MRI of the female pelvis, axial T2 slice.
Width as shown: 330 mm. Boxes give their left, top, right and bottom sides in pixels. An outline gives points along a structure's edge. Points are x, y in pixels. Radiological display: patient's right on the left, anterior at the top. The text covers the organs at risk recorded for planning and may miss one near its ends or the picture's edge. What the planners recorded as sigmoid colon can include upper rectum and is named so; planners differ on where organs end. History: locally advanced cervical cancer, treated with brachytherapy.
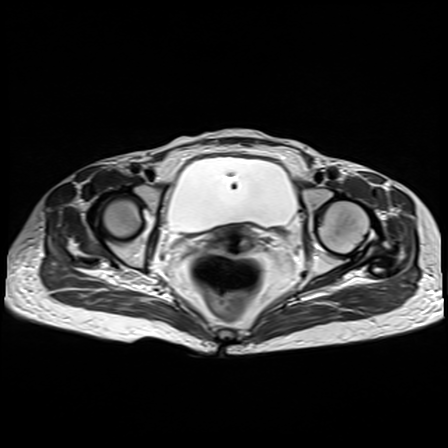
This image is taken near the widest part of the femoral heads. This slice includes the bladder, the rectum and both femoral heads. The bladder measures 9.9 x 6.0 cm (width x depth). A gap of 17 mm separates the bladder from the rectum on this image.
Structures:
- Bladder: outline (205, 154) (248, 154) (279, 161) (294, 182) (297, 213) (280, 228) (226, 224) (199, 234) (170, 234) (164, 227) (164, 212) (171, 184) (188, 161)
- Rectum: outline (210, 255) (223, 255) (233, 261) (259, 259) (263, 265) (262, 287) (233, 321) (221, 319) (192, 286) (192, 266) (203, 256)
- Right femoral head: outline (118, 199) (126, 199) (142, 209) (142, 226) (128, 237) (111, 235) (104, 227) (104, 212)
- Left femoral head: outline (336, 200) (356, 202) (368, 213) (366, 235) (354, 247) (342, 252) (331, 251) (317, 237) (321, 216)